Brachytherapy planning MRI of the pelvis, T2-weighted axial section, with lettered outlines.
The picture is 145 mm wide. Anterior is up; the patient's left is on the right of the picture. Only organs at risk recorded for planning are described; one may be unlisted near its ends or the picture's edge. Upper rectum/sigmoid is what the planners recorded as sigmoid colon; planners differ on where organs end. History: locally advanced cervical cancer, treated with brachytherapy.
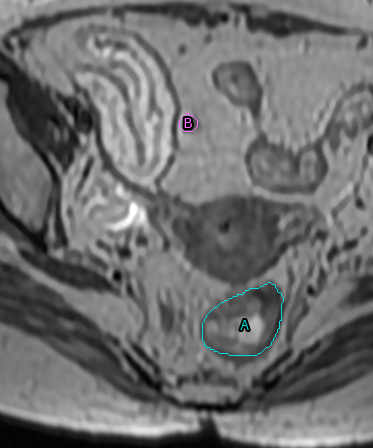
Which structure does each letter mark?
A: rectum
B: urinary bladder